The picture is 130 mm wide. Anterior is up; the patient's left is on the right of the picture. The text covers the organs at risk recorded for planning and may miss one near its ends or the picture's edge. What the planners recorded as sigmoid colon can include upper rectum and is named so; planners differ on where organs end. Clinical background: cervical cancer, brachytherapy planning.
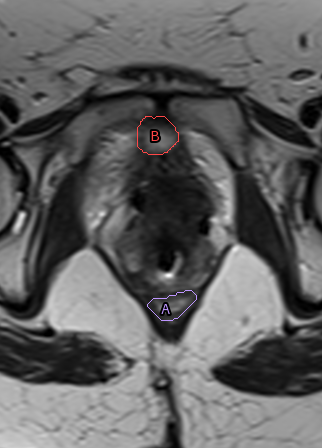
MRI of the female pelvis, axial T2-weighted image, with lettered outlines.
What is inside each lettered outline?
A: rectum
B: urinary bladder
A gap of 56 mm separates the urinary bladder from the rectum on this image.